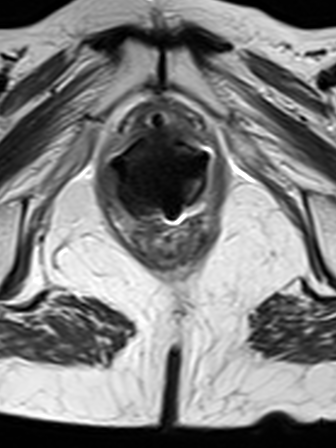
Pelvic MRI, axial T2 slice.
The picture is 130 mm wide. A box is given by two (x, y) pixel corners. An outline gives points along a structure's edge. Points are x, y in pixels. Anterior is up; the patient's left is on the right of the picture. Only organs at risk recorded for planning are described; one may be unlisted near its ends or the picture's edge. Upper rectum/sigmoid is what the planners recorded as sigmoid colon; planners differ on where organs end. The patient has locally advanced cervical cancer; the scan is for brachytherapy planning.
Organs at risk on this slice: the rectum. The rectum is 29 x 17 mm in width and depth here.
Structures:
- Rectum: outline (195, 219) (200, 219) (205, 224) (205, 229) (197, 243) (178, 260) (158, 258) (139, 246) (132, 239) (137, 231) (171, 231) (185, 226)